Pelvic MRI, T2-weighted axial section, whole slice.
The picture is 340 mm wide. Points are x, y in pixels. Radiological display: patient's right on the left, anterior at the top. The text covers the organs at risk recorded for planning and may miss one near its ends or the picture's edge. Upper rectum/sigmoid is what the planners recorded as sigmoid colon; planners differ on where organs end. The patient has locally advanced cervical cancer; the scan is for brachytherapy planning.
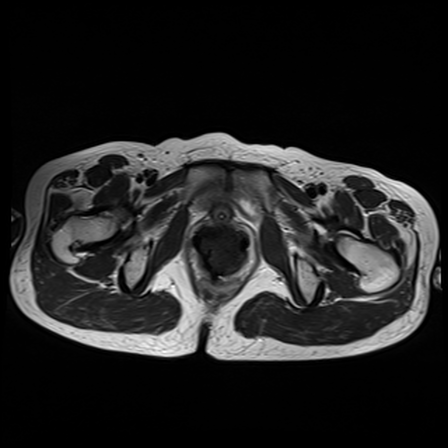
This image is taken about 2.5 cm below the center of the femoral heads. The rectum measures 3.2 x 1.1 cm (width x depth).
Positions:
- Rectum: (221, 289)